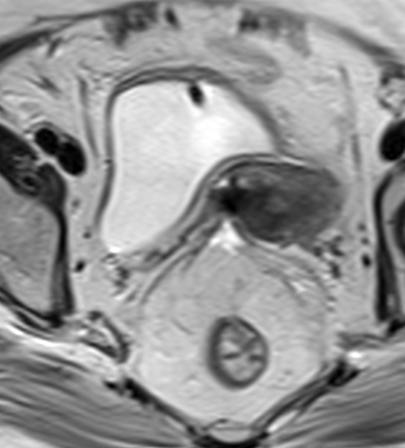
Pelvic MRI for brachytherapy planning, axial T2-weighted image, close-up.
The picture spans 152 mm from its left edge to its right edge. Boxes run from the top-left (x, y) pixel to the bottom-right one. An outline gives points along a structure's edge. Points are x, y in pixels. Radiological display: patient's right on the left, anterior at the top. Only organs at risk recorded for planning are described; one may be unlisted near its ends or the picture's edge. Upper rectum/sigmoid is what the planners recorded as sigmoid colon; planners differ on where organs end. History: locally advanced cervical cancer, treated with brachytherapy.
The bladder is 6.8 x 6.9 cm in width and depth on this image. The rectum is 2.1 x 2.5 cm in width and depth here. A gap of 38 mm separates the bladder from the rectum on this image.
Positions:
- Bladder: outline 158,71 204,71 228,82 271,126 274,140 266,149 213,158 193,184 178,222 161,239 109,251 97,239 97,213 111,164 111,103 120,88
- Rectum: outline 225,321 236,321 257,329 263,341 263,367 257,379 248,385 225,382 210,364 210,335